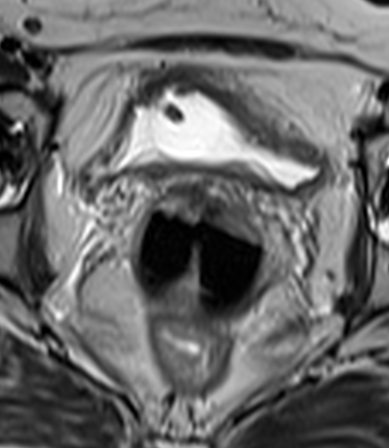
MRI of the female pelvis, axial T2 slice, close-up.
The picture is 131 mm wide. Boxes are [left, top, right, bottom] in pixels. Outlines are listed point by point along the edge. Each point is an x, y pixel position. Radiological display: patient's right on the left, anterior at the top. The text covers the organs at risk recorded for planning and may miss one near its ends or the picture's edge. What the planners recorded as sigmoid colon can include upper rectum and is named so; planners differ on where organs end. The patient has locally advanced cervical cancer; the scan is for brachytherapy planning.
A gap of 48 mm separates the bladder from the rectum on this image.
[{"name": "bladder", "at": "outline 166,67 207,73 256,115 321,149 324,173 311,187 287,190 211,166 139,163 104,183 87,183 84,163 139,87"}, {"name": "rectum", "at": "outline 152,317 166,317 204,335 221,335 228,342 228,355 207,386 187,390 166,372 149,331"}]